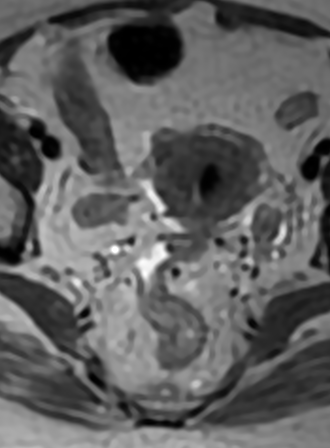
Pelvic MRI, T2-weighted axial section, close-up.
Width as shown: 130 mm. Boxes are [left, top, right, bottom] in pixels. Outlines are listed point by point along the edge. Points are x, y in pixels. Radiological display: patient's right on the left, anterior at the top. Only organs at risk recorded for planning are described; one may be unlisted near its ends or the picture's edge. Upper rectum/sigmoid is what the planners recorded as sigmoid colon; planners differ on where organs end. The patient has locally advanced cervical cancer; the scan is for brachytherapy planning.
Organs at risk on this image: the upper rectum/sigmoid. The upper rectum/sigmoid is seen across the midline.
The upper rectum/sigmoid is seen at outline 182,229 201,231 204,246 195,253 178,257 161,284 170,297 202,319 204,340 189,363 167,367 155,353 157,331 136,308 129,280 138,261 157,240.